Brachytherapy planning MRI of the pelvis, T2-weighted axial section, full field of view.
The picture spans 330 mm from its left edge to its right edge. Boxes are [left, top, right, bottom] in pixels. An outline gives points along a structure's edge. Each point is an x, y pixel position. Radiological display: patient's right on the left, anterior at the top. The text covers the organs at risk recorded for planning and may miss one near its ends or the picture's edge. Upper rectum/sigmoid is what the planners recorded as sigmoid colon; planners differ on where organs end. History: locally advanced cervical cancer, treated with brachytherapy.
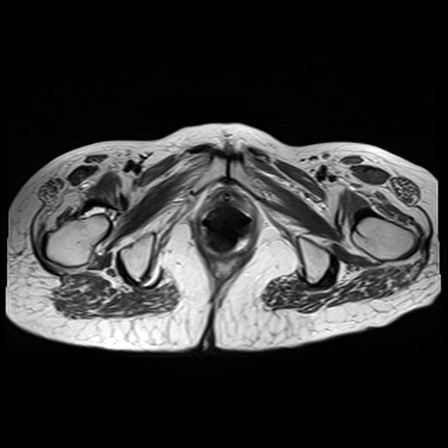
This image is taken about 3.5 cm below the center of the femoral heads. Organs at risk on this image: the rectum. The rectum measures 29 x 20 mm (width x depth).
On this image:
- Rectum: box [207, 252, 245, 278]